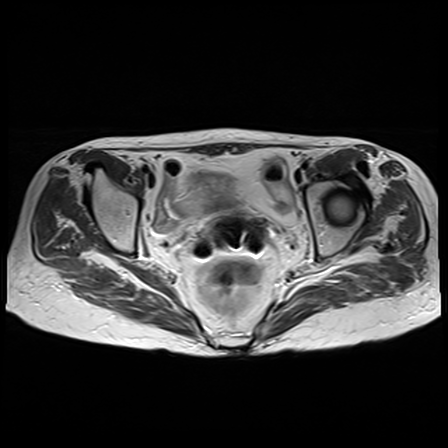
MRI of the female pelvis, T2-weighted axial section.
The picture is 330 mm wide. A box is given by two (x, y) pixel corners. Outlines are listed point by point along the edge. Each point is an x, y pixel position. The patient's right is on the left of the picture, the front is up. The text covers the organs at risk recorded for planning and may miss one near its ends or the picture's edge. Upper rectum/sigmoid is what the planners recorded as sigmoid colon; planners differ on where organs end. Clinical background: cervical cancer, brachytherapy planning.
The slice passes about 2.5 cm above the center of the femoral heads. The rectum is 4.8 x 4.4 cm in width and depth here.
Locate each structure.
The bladder occupies outline (200, 171) (223, 172) (234, 177) (235, 189) (233, 195) (219, 203) (205, 200) (191, 185) (192, 175).
The rectum occupies outline (217, 256) (251, 259) (261, 268) (261, 290) (240, 315) (216, 312) (198, 290) (199, 266).
The left femoral head is seen at outline (335, 195) (340, 195) (349, 200) (349, 212) (342, 219) (333, 217) (328, 210) (328, 202).